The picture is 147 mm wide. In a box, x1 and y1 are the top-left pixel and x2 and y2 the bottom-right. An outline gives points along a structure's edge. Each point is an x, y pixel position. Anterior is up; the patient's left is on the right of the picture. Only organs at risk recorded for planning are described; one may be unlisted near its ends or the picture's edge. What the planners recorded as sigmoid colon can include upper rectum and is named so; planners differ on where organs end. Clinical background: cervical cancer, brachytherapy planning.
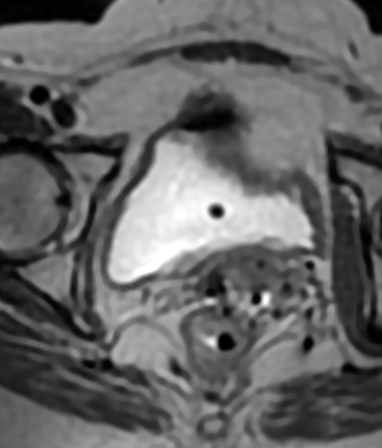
MRI of the female pelvis, axial T2-weighted image, cropped.
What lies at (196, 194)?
Bladder.
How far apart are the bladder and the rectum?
A gap of 16 mm separates the bladder from the rectum on this image.
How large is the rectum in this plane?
The rectum is 27 x 29 mm in width and depth here.
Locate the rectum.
Box x1=183 y1=306 x2=254 y2=380.
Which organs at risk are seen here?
Organs at risk on this slice: the bladder and the rectum.